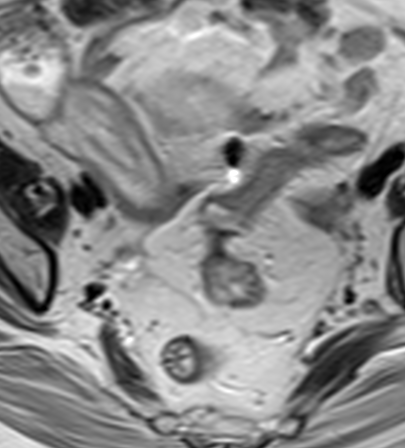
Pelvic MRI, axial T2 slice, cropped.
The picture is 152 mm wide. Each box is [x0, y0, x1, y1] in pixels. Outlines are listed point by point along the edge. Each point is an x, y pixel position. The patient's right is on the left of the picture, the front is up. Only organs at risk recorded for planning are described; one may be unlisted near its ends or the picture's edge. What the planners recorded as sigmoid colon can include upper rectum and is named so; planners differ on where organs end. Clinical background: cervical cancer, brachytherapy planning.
This slice cuts the upper rectum/sigmoid colon in two places.
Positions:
- Upper rectum/sigmoid colon (part 1): outline 172,341 187,341 204,347 207,353 204,370 196,376 178,376 172,373 164,359 164,350 167,344
- Upper rectum/sigmoid colon (part 2): outline 315,126 350,126 359,138 356,143 327,155 283,187 236,239 239,263 254,266 260,274 257,295 239,303 219,297 204,274 210,236 210,219 204,210 207,199 231,190 257,158 286,146